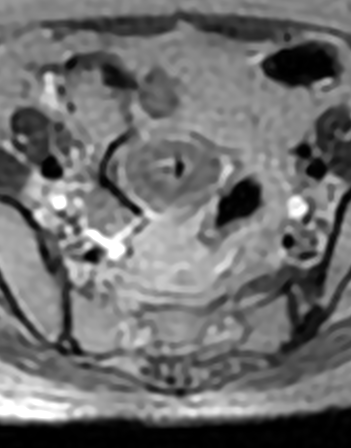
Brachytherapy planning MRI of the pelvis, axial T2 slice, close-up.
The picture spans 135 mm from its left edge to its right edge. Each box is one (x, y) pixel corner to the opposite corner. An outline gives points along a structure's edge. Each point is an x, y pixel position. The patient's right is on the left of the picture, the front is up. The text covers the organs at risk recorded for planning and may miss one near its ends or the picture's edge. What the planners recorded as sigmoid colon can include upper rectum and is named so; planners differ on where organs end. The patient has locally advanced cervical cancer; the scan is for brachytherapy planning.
This slice includes the upper rectum/sigmoid colon. The upper rectum/sigmoid colon lies to the patient's left of the midline.
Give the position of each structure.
The upper rectum/sigmoid colon is seen at box (200, 167) to (281, 243).